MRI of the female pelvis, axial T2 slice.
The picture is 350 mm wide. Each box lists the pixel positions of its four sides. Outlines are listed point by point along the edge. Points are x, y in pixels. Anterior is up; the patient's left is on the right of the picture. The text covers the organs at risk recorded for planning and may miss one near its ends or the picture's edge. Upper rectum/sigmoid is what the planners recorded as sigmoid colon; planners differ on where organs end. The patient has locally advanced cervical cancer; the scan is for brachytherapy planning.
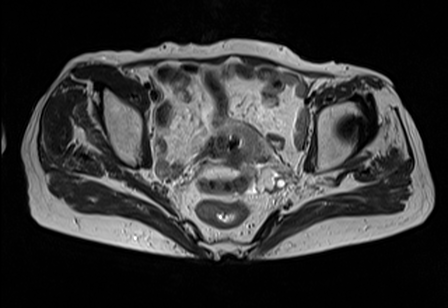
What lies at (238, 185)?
Upper rectum/sigmoid colon.
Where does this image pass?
The slice passes about 2.5 cm cranial to the center of the femoral heads.
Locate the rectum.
Box left=193, top=199, right=248, bottom=230.
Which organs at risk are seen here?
This slice includes the rectum and the upper rectum/sigmoid colon.
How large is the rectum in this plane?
The rectum measures 4.4 x 2.5 cm (width x depth).